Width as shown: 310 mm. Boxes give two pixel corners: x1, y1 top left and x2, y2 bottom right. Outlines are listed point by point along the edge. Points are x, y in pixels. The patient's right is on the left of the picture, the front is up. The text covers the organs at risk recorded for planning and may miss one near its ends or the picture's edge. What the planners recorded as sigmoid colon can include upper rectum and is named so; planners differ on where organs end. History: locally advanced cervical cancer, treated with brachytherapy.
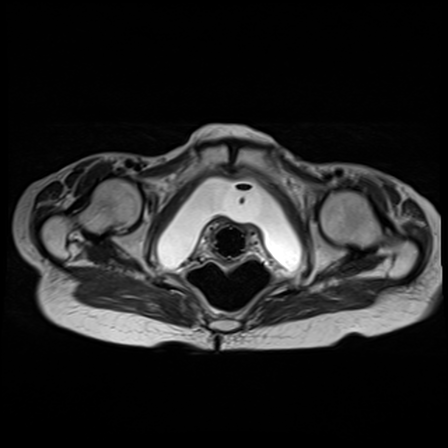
MRI of the female pelvis, T2-weighted axial section, full field of view.
Level: about 1 cm caudal to the center of the femoral heads. The urinary bladder is 11.5 x 7.8 cm in width and depth on this image. The rectum measures 6.6 x 4.4 cm (width x depth). The urinary bladder and the rectum lie 4 mm apart at their closest.
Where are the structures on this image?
Urinary bladder: box x1=144 y1=161 x2=310 y2=273.
The rectum lies at box x1=182 y1=255 x2=276 y2=317.